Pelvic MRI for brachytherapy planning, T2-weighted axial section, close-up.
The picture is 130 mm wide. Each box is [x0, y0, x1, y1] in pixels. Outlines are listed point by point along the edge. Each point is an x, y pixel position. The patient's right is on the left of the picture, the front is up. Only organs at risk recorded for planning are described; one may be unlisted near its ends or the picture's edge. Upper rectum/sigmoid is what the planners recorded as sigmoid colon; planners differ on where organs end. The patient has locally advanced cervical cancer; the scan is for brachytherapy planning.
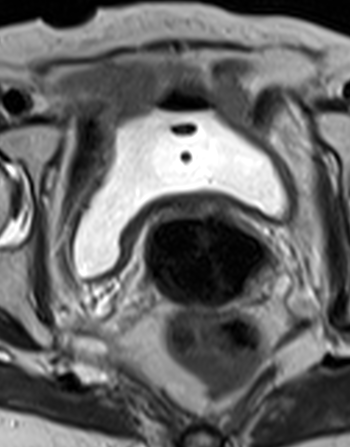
Organs at risk on this slice: the bladder and the rectum. The bladder and the rectum lie 29 mm apart at their closest.
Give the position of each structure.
Bladder: outline 171,84 199,84 224,118 279,157 296,179 299,196 285,215 265,215 224,190 160,193 126,224 112,265 87,279 70,265 70,238 90,196 112,171 115,126 132,112 154,107.
The rectum is seen at box [167, 309, 261, 397].